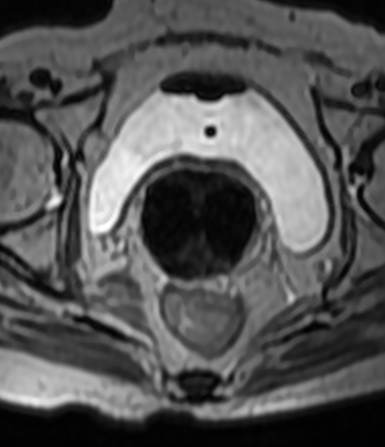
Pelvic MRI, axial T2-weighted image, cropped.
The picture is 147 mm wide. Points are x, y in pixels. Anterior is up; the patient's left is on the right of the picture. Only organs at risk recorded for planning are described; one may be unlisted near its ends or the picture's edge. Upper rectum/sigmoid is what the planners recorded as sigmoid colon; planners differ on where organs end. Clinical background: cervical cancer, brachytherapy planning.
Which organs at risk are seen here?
Organs at risk on this slice: the urinary bladder and the rectum.
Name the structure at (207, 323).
Rectum.
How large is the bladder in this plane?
The urinary bladder measures 9.5 x 7.2 cm (width x depth).
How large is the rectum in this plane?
The rectum is 3.1 x 2.7 cm in width and depth here.
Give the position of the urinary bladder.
(194, 115).